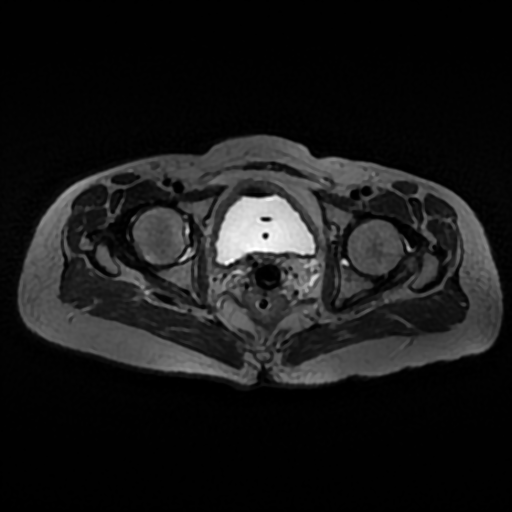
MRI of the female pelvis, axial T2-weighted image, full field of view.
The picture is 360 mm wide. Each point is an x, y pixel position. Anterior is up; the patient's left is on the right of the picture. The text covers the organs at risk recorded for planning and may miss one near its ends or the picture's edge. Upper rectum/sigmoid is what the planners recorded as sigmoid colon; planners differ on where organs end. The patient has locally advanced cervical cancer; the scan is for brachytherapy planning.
The slice passes near the center of the femoral heads. The rectum measures 3.4 x 2.7 cm (width x depth). On this section the femoral heads are 4.2 cm (right) and 4.1 cm (left) across.
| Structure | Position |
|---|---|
| urinary bladder | (254, 218) |
| rectum | (266, 311) |
| right femoral head | (159, 233) |
| left femoral head | (374, 247) |